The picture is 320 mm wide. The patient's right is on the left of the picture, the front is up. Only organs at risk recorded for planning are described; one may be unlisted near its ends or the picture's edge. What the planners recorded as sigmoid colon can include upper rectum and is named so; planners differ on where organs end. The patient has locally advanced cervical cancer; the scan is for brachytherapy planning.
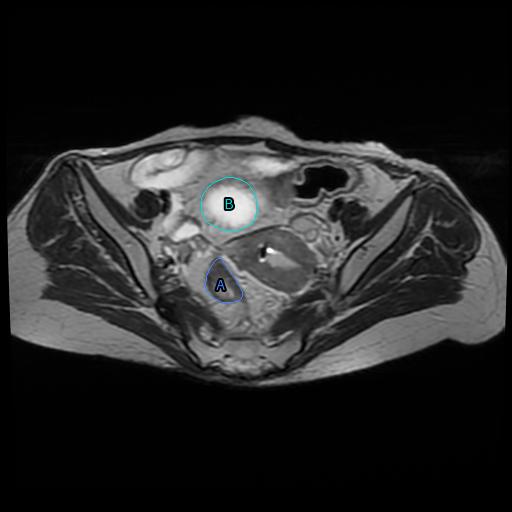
MRI of the female pelvis, axial T2-weighted image, with lettered outlines.
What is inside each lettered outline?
A: upper rectum/sigmoid
B: bladder
Level: about 5 cm cranial to the center of the femoral heads. The upper rectum/sigmoid is seen to the patient's right of the midline.